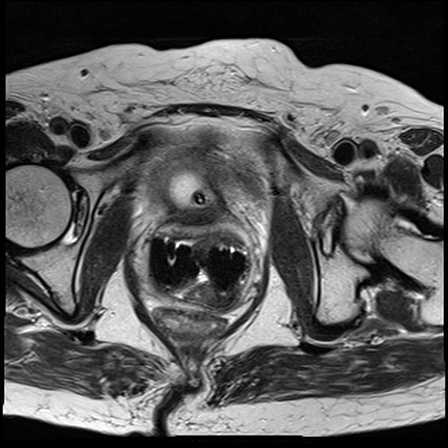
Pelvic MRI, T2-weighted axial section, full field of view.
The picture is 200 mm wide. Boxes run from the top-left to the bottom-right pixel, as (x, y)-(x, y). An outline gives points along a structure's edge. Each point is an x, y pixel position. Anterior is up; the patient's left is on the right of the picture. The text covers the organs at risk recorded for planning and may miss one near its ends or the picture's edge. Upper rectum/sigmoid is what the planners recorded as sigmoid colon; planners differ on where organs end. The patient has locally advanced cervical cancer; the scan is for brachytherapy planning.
This image is taken about 1.5 cm caudal to the center of the femoral heads. The rectum measures 3.4 x 1.3 cm (width x depth). A gap of 44 mm separates the bladder from the rectum on this image.
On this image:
- Bladder: box (154, 150)-(266, 212)
- Rectum: box (153, 307)-(229, 335)